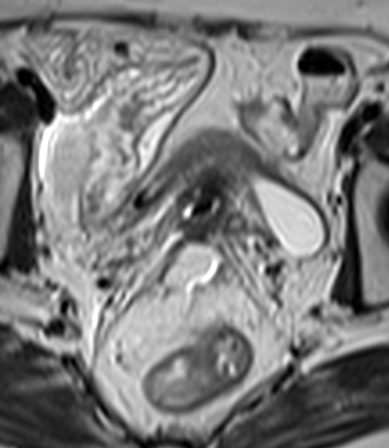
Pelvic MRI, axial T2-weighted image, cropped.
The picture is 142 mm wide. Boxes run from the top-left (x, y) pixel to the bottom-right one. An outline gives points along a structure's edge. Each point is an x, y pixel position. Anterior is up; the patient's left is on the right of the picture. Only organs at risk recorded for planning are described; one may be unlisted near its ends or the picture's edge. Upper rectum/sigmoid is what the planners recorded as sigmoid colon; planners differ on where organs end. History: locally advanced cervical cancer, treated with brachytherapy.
The bladder is 68 x 46 mm in width and depth on this image. The rectum is 37 x 34 mm in width and depth here.
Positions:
- Bladder: outline 206,134 238,134 245,138 296,192 321,210 324,217 324,242 310,256 296,256 274,235 267,217 253,199 249,188 253,174 231,152 213,152 188,166 156,202 149,202 141,195 163,163
- Rectum: outline 217,321 224,321 245,342 242,375 224,393 195,411 159,407 149,396 149,378